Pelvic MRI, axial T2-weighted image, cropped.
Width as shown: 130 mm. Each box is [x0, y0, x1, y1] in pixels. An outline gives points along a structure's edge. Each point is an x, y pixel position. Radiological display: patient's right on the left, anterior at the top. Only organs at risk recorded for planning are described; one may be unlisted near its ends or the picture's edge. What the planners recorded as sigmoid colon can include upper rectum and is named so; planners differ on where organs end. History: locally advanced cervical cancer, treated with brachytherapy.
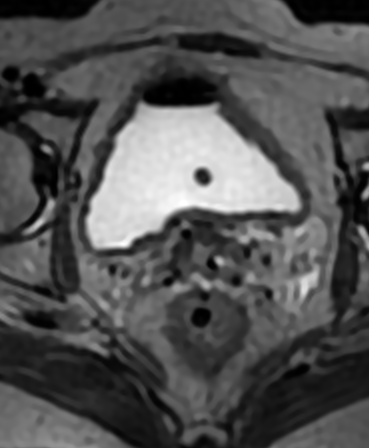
Organs at risk on this slice: the urinary bladder and the rectum. The urinary bladder is 8.2 x 7.0 cm in width and depth on this image. The rectum measures 3.0 x 3.0 cm (width x depth). A gap of 22 mm separates the urinary bladder from the rectum on this image.
On this image:
- Urinary bladder: box [80, 56, 311, 255]
- Rectum: box [166, 286, 249, 369]